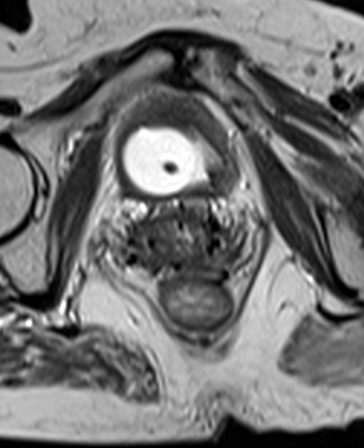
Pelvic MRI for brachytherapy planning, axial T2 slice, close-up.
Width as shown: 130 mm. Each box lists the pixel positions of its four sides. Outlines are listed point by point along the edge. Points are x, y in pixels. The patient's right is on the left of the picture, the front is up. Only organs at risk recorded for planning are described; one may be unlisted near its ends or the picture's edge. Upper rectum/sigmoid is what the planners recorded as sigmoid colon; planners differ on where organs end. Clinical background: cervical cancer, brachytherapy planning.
The urinary bladder is 43 x 35 mm in width and depth on this image.
Positions:
- Urinary bladder: outline (154, 99) (192, 99) (215, 122) (235, 166) (227, 189) (128, 195) (117, 186) (125, 120)
- Rectum: outline (172, 279) (201, 279) (204, 282) (212, 282) (230, 299) (230, 313) (224, 319) (209, 325) (180, 322) (163, 302) (163, 287)